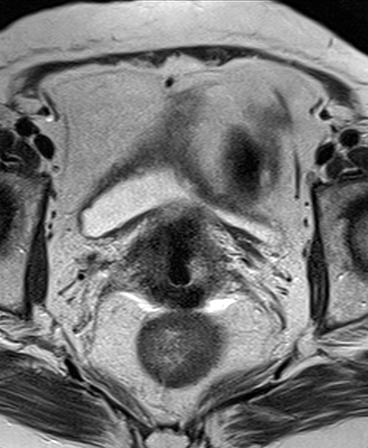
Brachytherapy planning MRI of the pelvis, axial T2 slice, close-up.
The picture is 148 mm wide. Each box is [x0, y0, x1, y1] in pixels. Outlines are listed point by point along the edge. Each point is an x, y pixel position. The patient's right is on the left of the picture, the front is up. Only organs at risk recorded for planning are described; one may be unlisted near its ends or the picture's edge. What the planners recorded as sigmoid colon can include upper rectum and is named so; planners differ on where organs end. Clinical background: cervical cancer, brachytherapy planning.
Organs at risk on this image: the urinary bladder and the rectum. The urinary bladder measures 8.3 x 6.2 cm (width x depth). The rectum measures 3.3 x 3.0 cm (width x depth).
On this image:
- Urinary bladder: outline 185,92 193,94 196,103 196,125 188,153 201,181 224,201 282,223 285,229 282,244 268,246 251,240 190,204 162,206 142,223 109,238 84,235 80,215 95,187 106,173 157,134 174,95
- Rectum: box [140, 311, 221, 385]